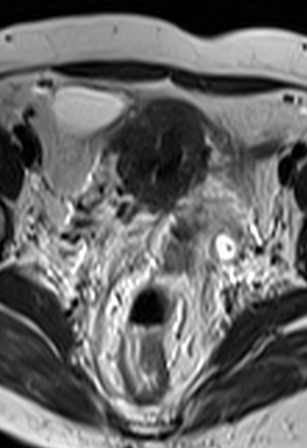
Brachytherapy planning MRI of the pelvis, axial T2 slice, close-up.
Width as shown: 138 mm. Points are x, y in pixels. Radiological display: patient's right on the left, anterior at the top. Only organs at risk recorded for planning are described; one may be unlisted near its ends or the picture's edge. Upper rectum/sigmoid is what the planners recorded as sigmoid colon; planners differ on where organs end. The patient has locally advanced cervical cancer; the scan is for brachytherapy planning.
The upper rectum/sigmoid colon lies across the midline.
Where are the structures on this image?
The urinary bladder is seen at (79, 106).
The upper rectum/sigmoid colon lies at (143, 315).